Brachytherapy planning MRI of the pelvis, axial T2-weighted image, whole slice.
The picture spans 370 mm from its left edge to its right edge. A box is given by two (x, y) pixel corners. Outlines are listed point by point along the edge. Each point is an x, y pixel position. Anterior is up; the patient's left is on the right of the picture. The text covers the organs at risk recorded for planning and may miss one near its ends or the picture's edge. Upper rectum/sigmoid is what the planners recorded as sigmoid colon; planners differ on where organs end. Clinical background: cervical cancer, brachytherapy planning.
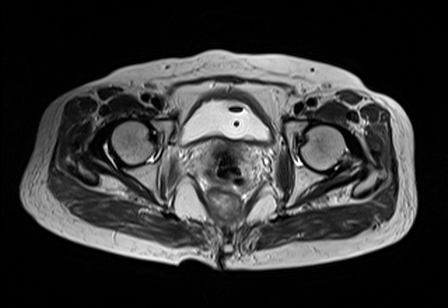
This image is taken near the center of the femoral heads. This slice includes the urinary bladder, the rectum and both femoral heads. The rectum is 29 x 28 mm in width and depth here. The urinary bladder and the rectum lie 39 mm apart at their closest.
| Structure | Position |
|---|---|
| urinary bladder | outline (217, 87) (228, 87) (251, 97) (269, 119) (275, 130) (275, 139) (265, 144) (220, 137) (181, 146) (177, 142) (177, 135) (189, 107) (206, 90) |
| rectum | outline (210, 188) (233, 192) (240, 196) (241, 202) (238, 210) (230, 220) (223, 220) (212, 209) (207, 202) (207, 191) |
| right femoral head | outline (123, 122) (137, 122) (150, 133) (149, 140) (153, 144) (153, 150) (139, 164) (126, 163) (112, 146) (112, 135) |
| left femoral head | outline (321, 125) (326, 125) (336, 129) (345, 136) (346, 140) (343, 154) (325, 170) (319, 170) (307, 164) (300, 154) (300, 150) (307, 137) (307, 132) |